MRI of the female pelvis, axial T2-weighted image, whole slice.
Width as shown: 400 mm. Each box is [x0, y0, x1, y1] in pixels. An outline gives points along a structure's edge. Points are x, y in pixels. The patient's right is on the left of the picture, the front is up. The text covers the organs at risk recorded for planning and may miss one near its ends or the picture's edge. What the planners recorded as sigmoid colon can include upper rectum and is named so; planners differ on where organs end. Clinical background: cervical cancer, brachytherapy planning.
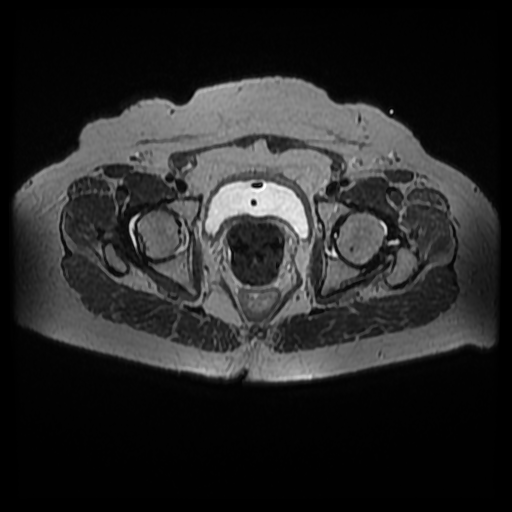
Level: near the widest part of the femoral heads. The urinary bladder measures 86 x 53 mm (width x depth). The rectum measures 33 x 26 mm (width x depth). The urinary bladder and the rectum lie 43 mm apart at their closest. On this section the femoral heads are 40 mm (right) and 42 mm (left) across.
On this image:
- Urinary bladder: box [202, 172, 311, 239]
- Rectum: box [238, 288, 279, 320]
- Right femoral head: box [138, 211, 179, 260]
- Left femoral head: box [337, 213, 384, 262]